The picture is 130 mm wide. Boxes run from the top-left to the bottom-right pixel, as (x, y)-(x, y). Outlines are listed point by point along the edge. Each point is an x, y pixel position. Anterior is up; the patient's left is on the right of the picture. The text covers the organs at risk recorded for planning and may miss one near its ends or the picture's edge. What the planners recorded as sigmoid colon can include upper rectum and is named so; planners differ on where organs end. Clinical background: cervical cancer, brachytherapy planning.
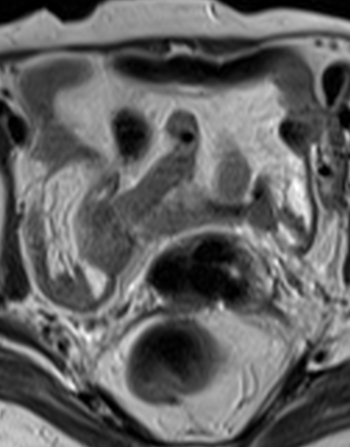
MRI of the female pelvis, axial T2 slice, close-up.
This slice includes the bladder and the rectum.
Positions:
- Bladder: outline (179, 112) (190, 112) (196, 118) (199, 151) (168, 148) (168, 121)
- Rectum: outline (179, 315) (196, 318) (212, 332) (221, 366) (193, 402) (160, 407) (135, 396) (129, 357) (148, 329)